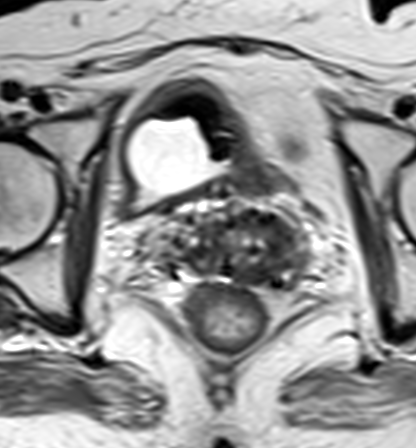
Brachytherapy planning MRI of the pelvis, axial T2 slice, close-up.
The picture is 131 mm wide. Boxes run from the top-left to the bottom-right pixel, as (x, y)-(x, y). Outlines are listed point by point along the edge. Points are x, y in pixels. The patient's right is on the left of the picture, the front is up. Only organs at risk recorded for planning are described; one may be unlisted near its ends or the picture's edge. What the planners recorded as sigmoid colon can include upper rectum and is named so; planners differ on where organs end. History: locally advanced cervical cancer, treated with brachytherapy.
Organs at risk on this image: the urinary bladder and the rectum. The urinary bladder and the rectum lie 26 mm apart at their closest.
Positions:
- Urinary bladder: box (117, 79)-(290, 221)
- Rectum: box (184, 282)-(265, 353)